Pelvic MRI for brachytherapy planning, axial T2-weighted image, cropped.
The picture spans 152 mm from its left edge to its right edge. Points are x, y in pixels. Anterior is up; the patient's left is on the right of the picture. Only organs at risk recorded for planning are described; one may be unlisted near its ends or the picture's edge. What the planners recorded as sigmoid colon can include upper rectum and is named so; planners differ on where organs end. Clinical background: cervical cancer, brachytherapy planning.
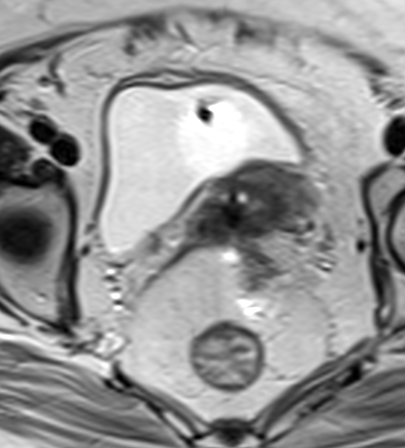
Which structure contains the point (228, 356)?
Rectum.
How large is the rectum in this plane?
The rectum is 2.5 x 2.5 cm in width and depth here.
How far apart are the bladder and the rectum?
A gap of 38 mm separates the urinary bladder from the rectum on this image.
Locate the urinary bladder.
(161, 132).
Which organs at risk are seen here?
Organs at risk on this image: the urinary bladder and the rectum.